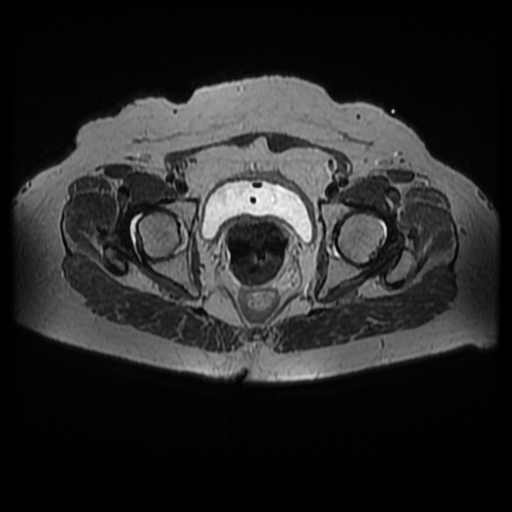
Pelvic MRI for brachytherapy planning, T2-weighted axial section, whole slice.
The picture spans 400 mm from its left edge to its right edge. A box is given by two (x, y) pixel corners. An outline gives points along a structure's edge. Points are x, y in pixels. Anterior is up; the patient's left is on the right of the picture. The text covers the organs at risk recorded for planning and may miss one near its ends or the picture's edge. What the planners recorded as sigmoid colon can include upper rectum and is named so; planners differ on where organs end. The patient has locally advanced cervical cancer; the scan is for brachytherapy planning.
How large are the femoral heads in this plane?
In this plane the right femoral head is 36 mm across and the left 42 mm.
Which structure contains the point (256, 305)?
Rectum.
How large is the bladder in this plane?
The bladder measures 90 x 57 mm (width x depth).
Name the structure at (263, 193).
Bladder.
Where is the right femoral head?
Box (138, 213)-(178, 255).
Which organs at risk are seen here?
Organs at risk on this image: the bladder, the rectum and both femoral heads.